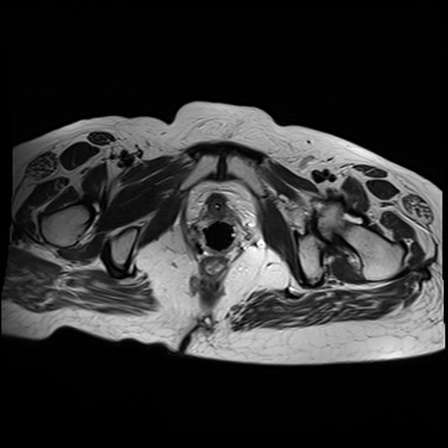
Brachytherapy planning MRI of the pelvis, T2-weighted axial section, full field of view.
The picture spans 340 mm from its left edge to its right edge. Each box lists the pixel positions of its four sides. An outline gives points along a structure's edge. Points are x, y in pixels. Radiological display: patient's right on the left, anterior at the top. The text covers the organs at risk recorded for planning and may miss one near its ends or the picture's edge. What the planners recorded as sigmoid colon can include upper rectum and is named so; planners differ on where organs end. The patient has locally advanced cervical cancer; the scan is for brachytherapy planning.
This image is taken about 3.5 cm caudal to the center of the femoral heads. Organs at risk on this slice: the rectum. The rectum is 19 x 15 mm in width and depth here.
The rectum is seen at box left=202, top=256, right=226, bottom=275.